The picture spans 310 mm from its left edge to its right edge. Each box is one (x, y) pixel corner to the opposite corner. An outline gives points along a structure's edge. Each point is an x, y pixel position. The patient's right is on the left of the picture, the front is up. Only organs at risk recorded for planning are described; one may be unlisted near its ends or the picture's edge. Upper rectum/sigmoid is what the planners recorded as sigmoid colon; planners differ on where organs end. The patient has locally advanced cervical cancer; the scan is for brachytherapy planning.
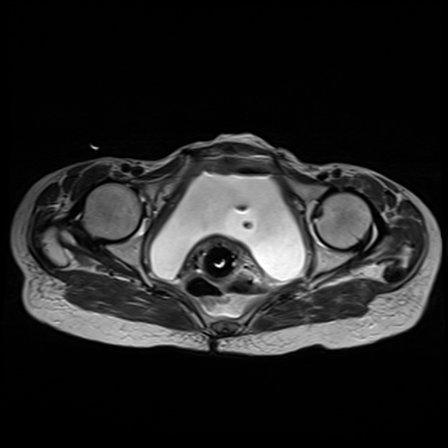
Pelvic MRI, T2-weighted axial section, full field of view.
The slice passes near the center of the femoral heads. Organs at risk on this image: the bladder, the rectum and both femoral heads. The rectum measures 58 x 34 mm (width x depth). The bladder and the rectum lie 6 mm apart at their closest. On this section the femoral heads are 44 mm (right) and 43 mm (left) across.
Bladder: box (148, 165) to (304, 282).
The rectum occupies box (185, 270) to (268, 318).
Right femoral head: box (81, 183) to (142, 240).
The left femoral head occupies box (314, 193) to (371, 248).